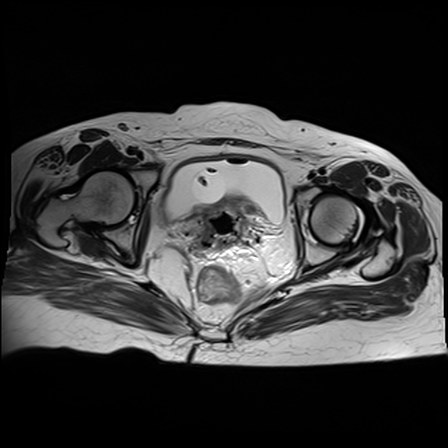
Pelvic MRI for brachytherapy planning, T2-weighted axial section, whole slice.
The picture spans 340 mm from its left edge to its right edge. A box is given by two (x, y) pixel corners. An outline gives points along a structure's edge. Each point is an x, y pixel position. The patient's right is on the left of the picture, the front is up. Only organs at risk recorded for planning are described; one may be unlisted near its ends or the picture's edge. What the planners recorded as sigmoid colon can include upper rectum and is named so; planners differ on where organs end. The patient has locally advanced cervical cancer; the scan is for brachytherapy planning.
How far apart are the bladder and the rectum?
A gap of 38 mm separates the urinary bladder from the rectum on this image.
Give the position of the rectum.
Box (196, 265)-(240, 304).
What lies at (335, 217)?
Left femoral head.
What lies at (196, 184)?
Urinary bladder.
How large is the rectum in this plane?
The rectum is 34 x 31 mm in width and depth here.
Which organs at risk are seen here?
This slice includes the urinary bladder, the rectum and the left femoral head.